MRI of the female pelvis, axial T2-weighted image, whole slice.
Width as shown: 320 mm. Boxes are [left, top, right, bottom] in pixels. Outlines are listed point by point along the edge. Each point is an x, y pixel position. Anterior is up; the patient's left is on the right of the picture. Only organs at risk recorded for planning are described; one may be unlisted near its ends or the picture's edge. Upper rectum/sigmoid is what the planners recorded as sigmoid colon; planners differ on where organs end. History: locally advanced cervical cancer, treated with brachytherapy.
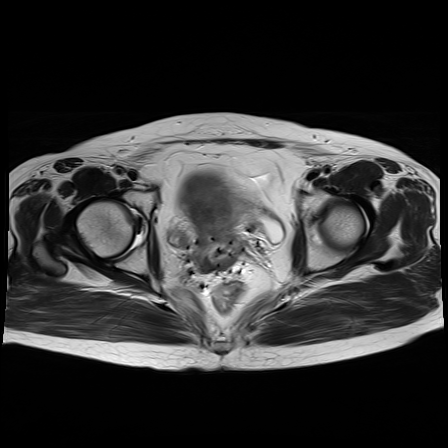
This image is taken near the center of the femoral heads. The rectum is 25 x 24 mm in width and depth here. A gap of 34 mm separates the bladder from the rectum on this image. The bladder appears as two separate parts on this slice.
The bladder (part 1) is seen at outline 173,230 180,230 185,233 187,236 186,240 179,245 174,245 170,243 168,237 170,232.
The bladder (part 2) is seen at outline 263,209 270,211 277,217 284,228 283,236 277,243 271,242 266,238 259,223 259,213.
Rectum: outline 231,279 238,279 244,285 228,309 221,312 213,303 210,294 216,285.
The right femoral head is seen at outline 99,202 119,206 126,213 131,227 128,241 108,257 97,255 78,232 81,213 88,205.
Left femoral head: outline 334,206 355,207 363,216 361,234 347,244 333,243 320,229 321,222.